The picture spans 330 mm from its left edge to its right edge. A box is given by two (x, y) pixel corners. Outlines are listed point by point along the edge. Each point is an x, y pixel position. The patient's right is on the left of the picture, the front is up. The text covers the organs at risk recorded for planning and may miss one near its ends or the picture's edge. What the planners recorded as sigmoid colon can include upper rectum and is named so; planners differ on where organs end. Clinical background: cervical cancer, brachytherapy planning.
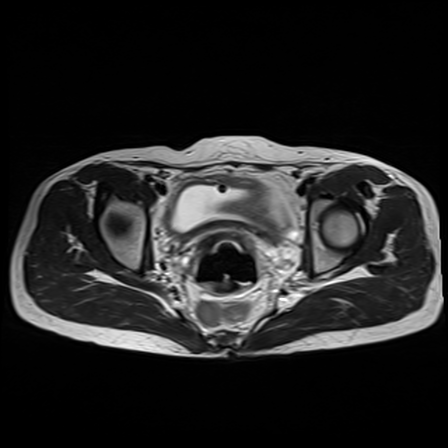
Pelvic MRI for brachytherapy planning, axial T2-weighted image, whole slice.
The slice passes about 2 cm above the center of the femoral heads. This slice includes the urinary bladder, the rectum and the left femoral head. The urinary bladder measures 8.2 x 5.1 cm (width x depth). The rectum is 4.7 x 2.1 cm in width and depth here.
The urinary bladder is seen at box (168, 176)-(279, 244).
The rectum lies at box (197, 297)-(261, 324).
The left femoral head lies at box (325, 211)-(357, 244).